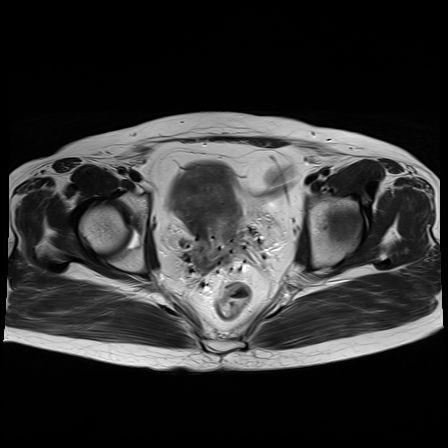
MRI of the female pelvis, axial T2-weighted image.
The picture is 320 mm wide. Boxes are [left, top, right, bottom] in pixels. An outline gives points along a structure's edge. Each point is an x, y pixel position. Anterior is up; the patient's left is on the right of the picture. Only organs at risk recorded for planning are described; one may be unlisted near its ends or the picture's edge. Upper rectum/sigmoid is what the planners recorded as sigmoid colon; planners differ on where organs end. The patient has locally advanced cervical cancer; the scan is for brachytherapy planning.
The slice passes about 0.5 cm above the center of the femoral heads.
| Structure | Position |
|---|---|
| rectum | outline 230,282 249,285 253,296 248,305 236,316 231,319 224,319 216,311 214,302 218,292 |
| right femoral head | outline 99,205 113,206 119,212 126,228 126,236 123,241 108,252 95,251 79,231 80,219 88,210 |